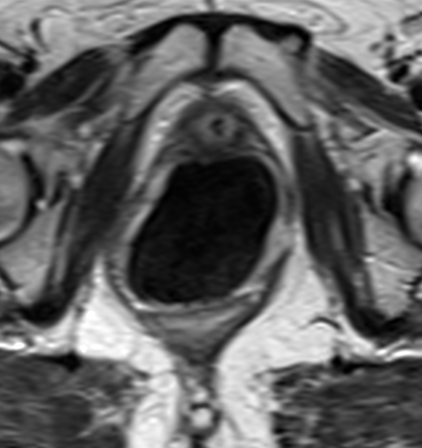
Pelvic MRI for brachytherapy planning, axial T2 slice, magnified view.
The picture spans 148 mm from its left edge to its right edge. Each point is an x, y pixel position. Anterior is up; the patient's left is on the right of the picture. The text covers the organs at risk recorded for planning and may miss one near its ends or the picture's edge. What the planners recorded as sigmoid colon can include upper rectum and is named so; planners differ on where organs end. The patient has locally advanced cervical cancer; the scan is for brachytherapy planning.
Organs at risk on this slice: the rectum. The rectum measures 3.7 x 1.9 cm (width x depth).
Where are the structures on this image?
Rectum: (201, 327).